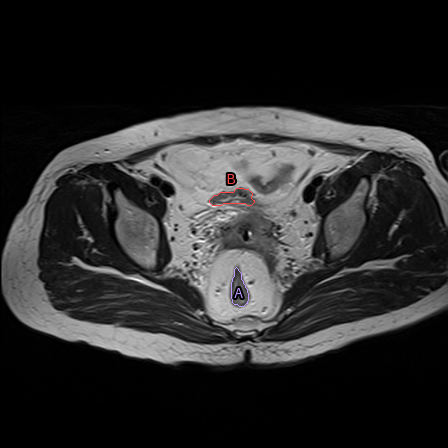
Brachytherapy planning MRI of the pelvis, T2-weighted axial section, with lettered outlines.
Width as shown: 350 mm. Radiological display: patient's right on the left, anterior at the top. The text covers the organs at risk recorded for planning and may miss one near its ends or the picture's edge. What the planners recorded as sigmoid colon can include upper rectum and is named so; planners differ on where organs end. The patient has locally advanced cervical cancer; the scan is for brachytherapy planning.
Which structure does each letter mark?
A: upper rectum/sigmoid
B: bladder
This image is taken about 3 cm above the center of the femoral heads. The bladder measures 36 x 14 mm (width x depth).